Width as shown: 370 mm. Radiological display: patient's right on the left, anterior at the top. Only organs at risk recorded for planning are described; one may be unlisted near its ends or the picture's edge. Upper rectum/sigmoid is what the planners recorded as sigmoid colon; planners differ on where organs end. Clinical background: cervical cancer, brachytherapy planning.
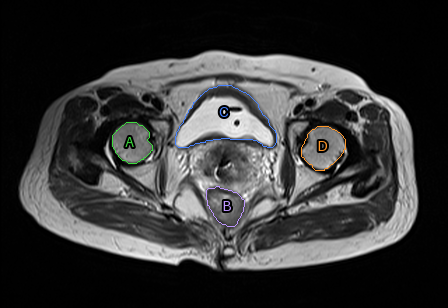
Pelvic MRI, T2-weighted axial section, with some structures outlined and lettered.
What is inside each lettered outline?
A: right femoral head
B: rectum
C: urinary bladder
D: left femoral head
Level: about 0.5 cm above the center of the femoral heads. A gap of 38 mm separates the urinary bladder from the rectum on this image.